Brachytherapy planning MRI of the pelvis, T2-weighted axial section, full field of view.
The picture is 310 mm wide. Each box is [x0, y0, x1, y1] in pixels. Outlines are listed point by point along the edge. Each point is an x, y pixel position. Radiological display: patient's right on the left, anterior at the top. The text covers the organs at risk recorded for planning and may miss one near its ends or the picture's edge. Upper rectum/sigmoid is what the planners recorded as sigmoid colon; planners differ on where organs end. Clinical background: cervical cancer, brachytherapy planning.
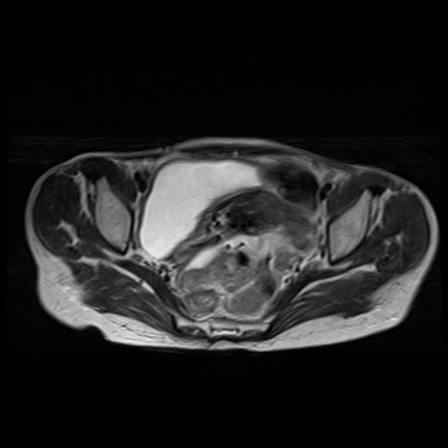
The slice passes about 3.5 cm cranial to the center of the femoral heads. This slice includes the urinary bladder and the rectum. The urinary bladder measures 87 x 70 mm (width x depth). The rectum is 65 x 44 mm in width and depth here.
The urinary bladder occupies outline 177,158 248,160 262,165 263,179 256,188 223,199 212,207 178,242 170,256 154,258 147,255 139,244 140,203 161,164.
The rectum occupies outline 233,252 249,252 256,258 272,259 276,268 276,290 272,298 254,314 196,310 184,293 186,273.